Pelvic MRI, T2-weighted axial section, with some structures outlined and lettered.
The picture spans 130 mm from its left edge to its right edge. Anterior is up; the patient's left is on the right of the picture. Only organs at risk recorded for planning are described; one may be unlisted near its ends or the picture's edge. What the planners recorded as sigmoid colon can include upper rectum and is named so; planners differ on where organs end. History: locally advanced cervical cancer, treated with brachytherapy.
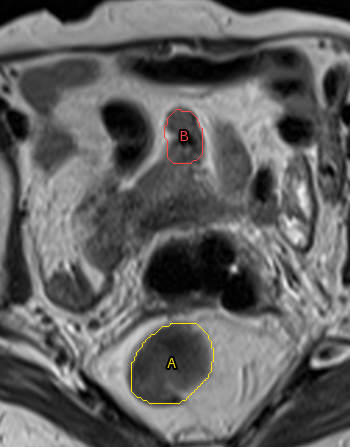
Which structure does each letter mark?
A: rectum
B: bladder
The bladder measures 1.4 x 2.1 cm (width x depth). The rectum measures 3.1 x 3.0 cm (width x depth).